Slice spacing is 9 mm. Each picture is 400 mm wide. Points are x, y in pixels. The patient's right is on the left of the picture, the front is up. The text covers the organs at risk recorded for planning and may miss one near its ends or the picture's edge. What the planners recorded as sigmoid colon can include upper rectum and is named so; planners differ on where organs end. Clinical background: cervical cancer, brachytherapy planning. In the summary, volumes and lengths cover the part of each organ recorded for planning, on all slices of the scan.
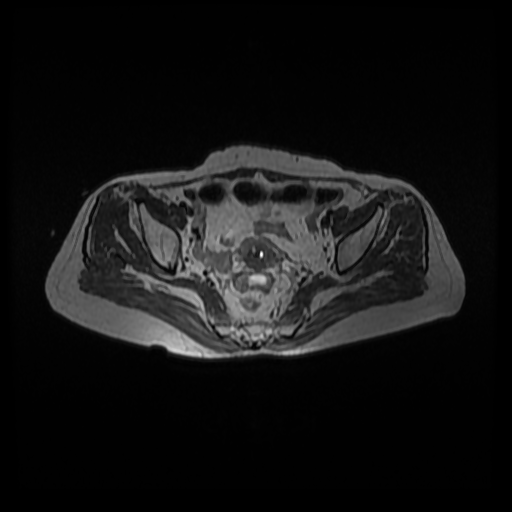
Pelvic MRI for brachytherapy planning: 7 axial T2 slices, cranial to caudal.
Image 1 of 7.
This image is taken about 3.5 cm above the center of the femoral heads. Points: bladder (277, 212), upper rectum/sigmoid (263, 281). The upper rectum/sigmoid lies across the midline.
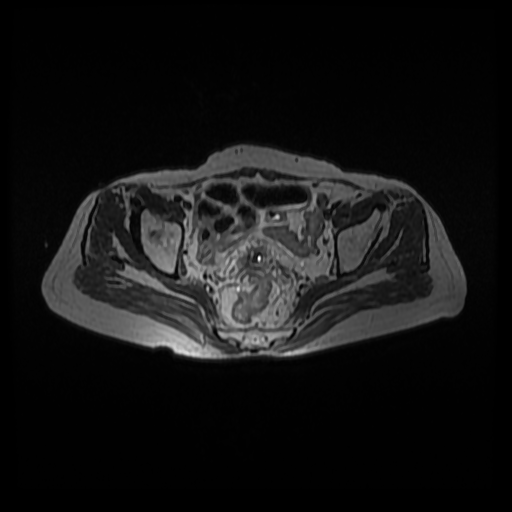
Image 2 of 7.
Level: about 2.5 cm cranial to the center of the femoral heads. Points: bladder (276, 216), upper rectum/sigmoid (249, 304). The upper rectum/sigmoid lies across the midline.
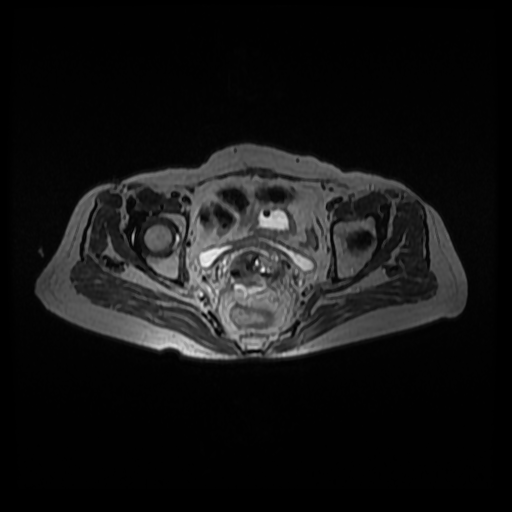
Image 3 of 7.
This image is taken about 1.5 cm cranial to the center of the femoral heads. Points: bladder (part 1) (207, 257), bladder (part 2) (272, 220), rectum (243, 316), right femoral head (157, 238). The rectum measures 3.4 x 2.1 cm (width x depth). A gap of 35 mm separates the bladder from the rectum on this image. The bladder appears as two separate parts on this slice.
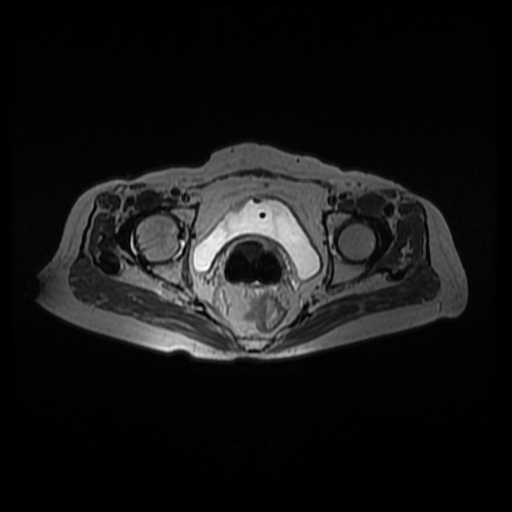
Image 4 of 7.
Level: about 1 cm cranial to the center of the femoral heads. Points: bladder (264, 215), rectum (267, 314), right femoral head (157, 236), left femoral head (356, 243).
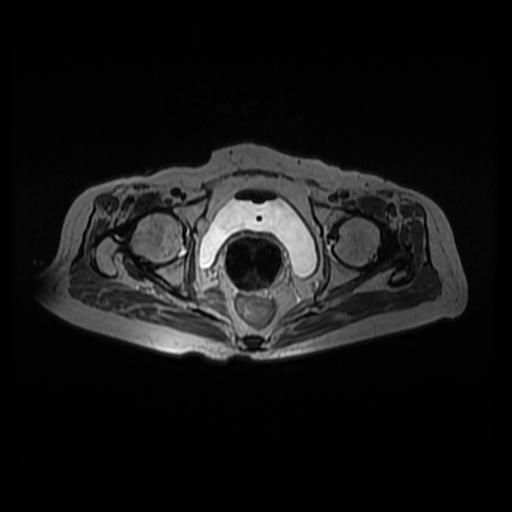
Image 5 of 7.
Level: near the widest part of the femoral heads. Points: bladder (251, 210), rectum (257, 312), right femoral head (157, 238), left femoral head (359, 238). The rectum measures 3.1 x 2.7 cm (width x depth).
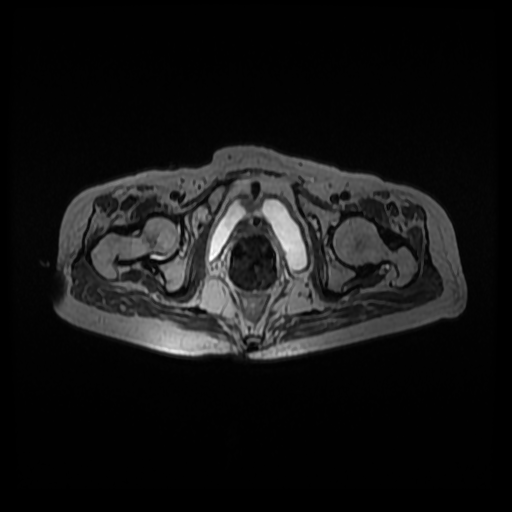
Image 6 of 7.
This image is taken about 1 cm caudal to the center of the femoral heads. Points: bladder (275, 210), rectum (248, 303). The bladder measures 8.0 x 6.3 cm (width x depth). A gap of 27 mm separates the bladder from the rectum on this image.
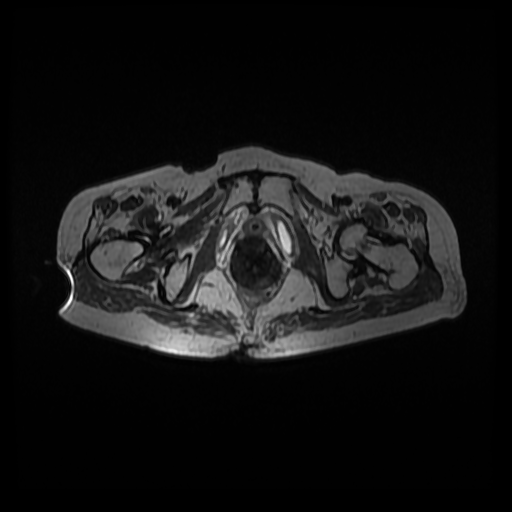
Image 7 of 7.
This image is taken about 2 cm caudal to the center of the femoral heads. Points: bladder (part 1) (233, 220), bladder (part 2) (285, 238). The bladder appears as two separate parts on this slice.
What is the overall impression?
The bladder takes up about 99 mL and is 5.8 cm tall as recorded. Rectum, recorded part: about 20 mL over 3.9 cm. Upper rectum/sigmoid, recorded part: about 8 mL over 1.2 cm in height. The rectum is deepest on image 4 (30 mm front to back). The femoral heads are widest near image 5.